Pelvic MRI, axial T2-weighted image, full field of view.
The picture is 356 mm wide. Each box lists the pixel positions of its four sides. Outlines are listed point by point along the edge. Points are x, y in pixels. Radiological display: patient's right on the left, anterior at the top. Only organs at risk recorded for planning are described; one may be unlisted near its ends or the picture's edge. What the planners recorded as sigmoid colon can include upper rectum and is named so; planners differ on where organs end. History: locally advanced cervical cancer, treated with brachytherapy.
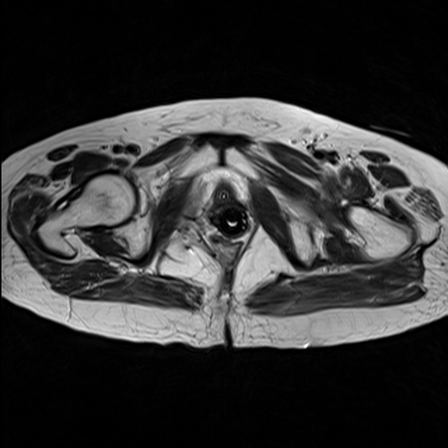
Level: about 3 cm caudal to the center of the femoral heads. The rectum is 26 x 23 mm in width and depth here.
The rectum lies at box left=209, top=234, right=240, bottom=262.